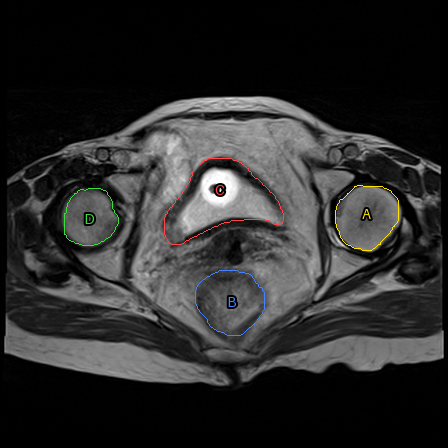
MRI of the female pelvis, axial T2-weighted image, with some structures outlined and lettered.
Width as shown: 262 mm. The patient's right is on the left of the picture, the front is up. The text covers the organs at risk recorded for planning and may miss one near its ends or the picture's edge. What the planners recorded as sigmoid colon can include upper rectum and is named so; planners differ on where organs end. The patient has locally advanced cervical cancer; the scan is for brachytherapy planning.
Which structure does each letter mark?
A: left femoral head
B: rectum
C: urinary bladder
D: right femoral head
The slice passes near the center of the femoral heads. A gap of 24 mm separates the urinary bladder from the rectum on this image.